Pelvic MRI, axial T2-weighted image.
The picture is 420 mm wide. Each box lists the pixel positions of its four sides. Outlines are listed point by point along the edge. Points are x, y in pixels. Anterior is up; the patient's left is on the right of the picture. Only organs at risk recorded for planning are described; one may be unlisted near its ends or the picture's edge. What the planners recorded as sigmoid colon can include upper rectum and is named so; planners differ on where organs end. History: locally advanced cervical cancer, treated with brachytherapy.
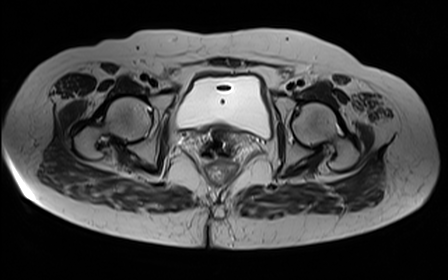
This image is taken about 1 cm below the center of the femoral heads. This slice includes the bladder and the rectum. The bladder is 9.3 x 6.6 cm in width and depth on this image. The rectum measures 3.0 x 2.2 cm (width x depth). The bladder and the rectum lie 30 mm apart at their closest.
The bladder lies at outline (203, 70) (255, 72) (263, 80) (265, 95) (273, 122) (272, 136) (269, 139) (261, 139) (227, 125) (212, 125) (192, 130) (178, 129) (175, 126) (175, 116) (179, 102) (192, 79).
Rectum: outline (220, 161) (234, 163) (237, 168) (221, 184) (214, 184) (209, 178) (206, 172) (206, 167) (210, 163).